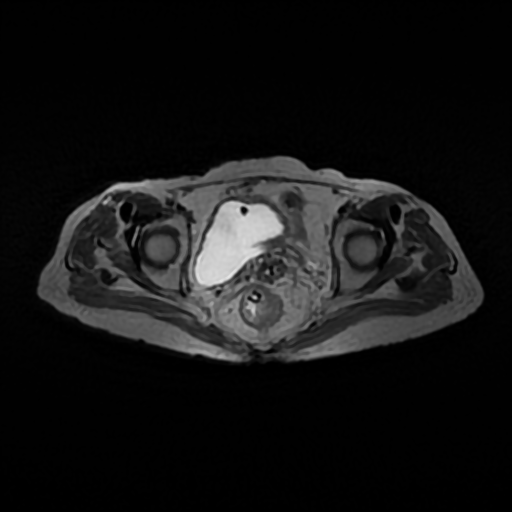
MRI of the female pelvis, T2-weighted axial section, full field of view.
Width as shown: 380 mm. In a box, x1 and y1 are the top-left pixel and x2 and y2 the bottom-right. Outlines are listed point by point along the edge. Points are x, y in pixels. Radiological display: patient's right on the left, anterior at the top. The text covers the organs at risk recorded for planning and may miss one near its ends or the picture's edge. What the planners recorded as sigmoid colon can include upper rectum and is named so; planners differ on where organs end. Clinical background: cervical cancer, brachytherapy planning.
This image is taken about 1 cm above the center of the femoral heads. The rectum is 32 x 33 mm in width and depth here. A gap of 13 mm separates the bladder from the rectum on this image.
Bladder: box x1=193 y1=196 x2=305 y2=286.
Rectum: box x1=241 y1=285 x2=283 y2=329.
The right femoral head occupies box x1=145 y1=233 x2=175 y2=263.
The left femoral head lies at box x1=347 y1=234 x2=377 y2=262.